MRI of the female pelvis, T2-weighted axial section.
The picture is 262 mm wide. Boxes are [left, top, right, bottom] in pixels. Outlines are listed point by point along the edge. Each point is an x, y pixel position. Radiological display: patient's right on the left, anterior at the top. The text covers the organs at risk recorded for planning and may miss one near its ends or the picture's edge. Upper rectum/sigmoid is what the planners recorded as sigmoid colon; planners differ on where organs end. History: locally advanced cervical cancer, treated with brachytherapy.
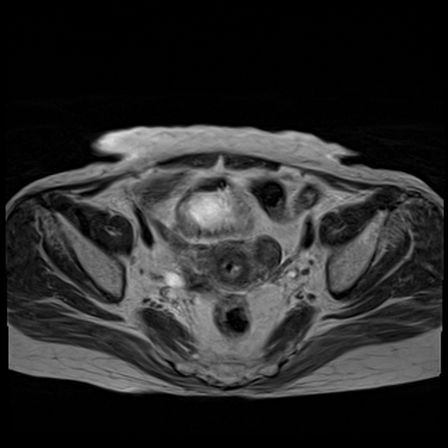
The slice passes about 3.5 cm above the center of the femoral heads. The urinary bladder measures 4.4 x 3.4 cm (width x depth). The rectum measures 2.0 x 2.5 cm (width x depth).
Positions:
- Urinary bladder: box [176, 179, 251, 236]
- Rectum: box [214, 294, 248, 336]